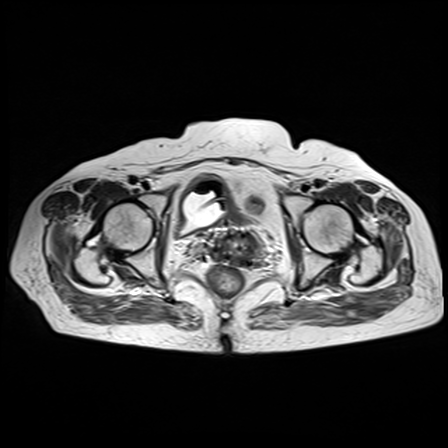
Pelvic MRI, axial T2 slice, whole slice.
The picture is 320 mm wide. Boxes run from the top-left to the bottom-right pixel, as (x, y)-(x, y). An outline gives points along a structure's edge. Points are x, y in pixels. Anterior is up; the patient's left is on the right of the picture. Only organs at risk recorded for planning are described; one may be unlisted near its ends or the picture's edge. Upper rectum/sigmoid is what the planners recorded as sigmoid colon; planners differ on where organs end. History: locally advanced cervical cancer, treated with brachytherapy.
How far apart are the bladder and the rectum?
A gap of 27 mm separates the urinary bladder from the rectum on this image.
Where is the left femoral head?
Box (305, 204)-(352, 251).
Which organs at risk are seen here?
Organs at risk on this image: the urinary bladder, the rectum and both femoral heads.
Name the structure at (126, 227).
Right femoral head.
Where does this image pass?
Level: near the widest part of the femoral heads.
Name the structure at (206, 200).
Urinary bladder.